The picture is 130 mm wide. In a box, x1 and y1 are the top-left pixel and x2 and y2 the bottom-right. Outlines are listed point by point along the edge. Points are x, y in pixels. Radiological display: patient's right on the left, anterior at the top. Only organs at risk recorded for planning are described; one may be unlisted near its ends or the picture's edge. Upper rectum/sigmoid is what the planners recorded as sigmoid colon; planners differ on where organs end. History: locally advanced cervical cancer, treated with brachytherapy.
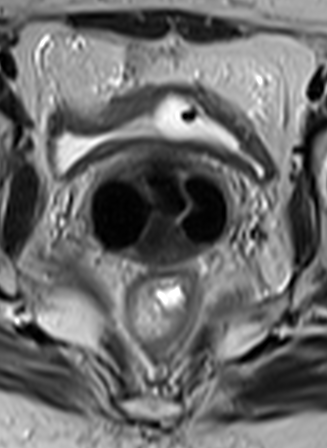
Pelvic MRI for brachytherapy planning, T2-weighted axial section.
Organs at risk on this slice: the urinary bladder and the rectum. The urinary bladder measures 91 x 40 mm (width x depth). The rectum is 29 x 35 mm in width and depth here. A gap of 46 mm separates the urinary bladder from the rectum on this image.
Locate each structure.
Urinary bladder: box x1=44 y1=82 x2=273 y2=182.
Rectum: box x1=126 y1=271 x2=197 y2=358.